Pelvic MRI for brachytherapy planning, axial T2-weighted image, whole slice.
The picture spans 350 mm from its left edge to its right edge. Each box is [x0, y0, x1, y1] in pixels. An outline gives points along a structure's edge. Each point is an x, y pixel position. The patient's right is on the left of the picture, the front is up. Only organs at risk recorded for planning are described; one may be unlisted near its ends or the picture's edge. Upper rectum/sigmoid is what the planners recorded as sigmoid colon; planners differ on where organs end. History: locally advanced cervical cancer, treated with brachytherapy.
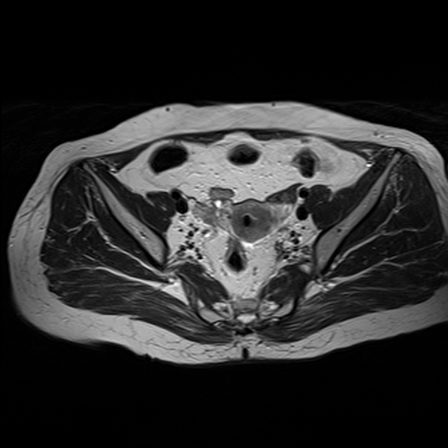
This image is taken about 5.5 cm above the center of the femoral heads. Organs at risk on this slice: the upper rectum/sigmoid.
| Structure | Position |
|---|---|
| upper rectum/sigmoid | box [224, 237, 247, 276] |